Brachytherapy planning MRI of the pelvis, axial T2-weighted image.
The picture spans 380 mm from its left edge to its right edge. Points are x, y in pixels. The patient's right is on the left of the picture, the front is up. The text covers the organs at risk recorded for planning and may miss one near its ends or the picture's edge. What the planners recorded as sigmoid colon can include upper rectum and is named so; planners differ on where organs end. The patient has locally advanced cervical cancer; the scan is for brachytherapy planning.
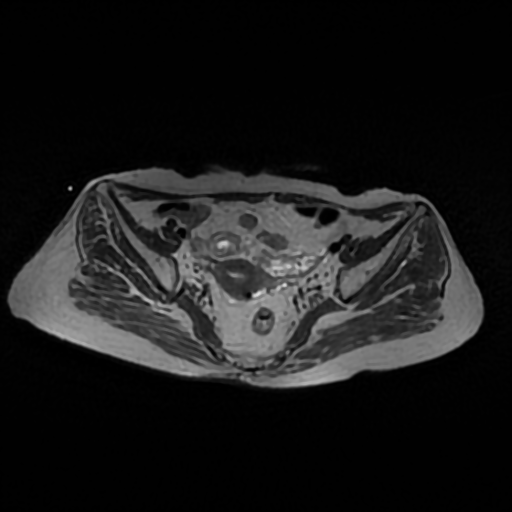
Level: about 4 cm above the center of the femoral heads. This slice includes the rectum. The rectum measures 16 x 21 mm (width x depth).
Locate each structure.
Rectum: (263, 319).